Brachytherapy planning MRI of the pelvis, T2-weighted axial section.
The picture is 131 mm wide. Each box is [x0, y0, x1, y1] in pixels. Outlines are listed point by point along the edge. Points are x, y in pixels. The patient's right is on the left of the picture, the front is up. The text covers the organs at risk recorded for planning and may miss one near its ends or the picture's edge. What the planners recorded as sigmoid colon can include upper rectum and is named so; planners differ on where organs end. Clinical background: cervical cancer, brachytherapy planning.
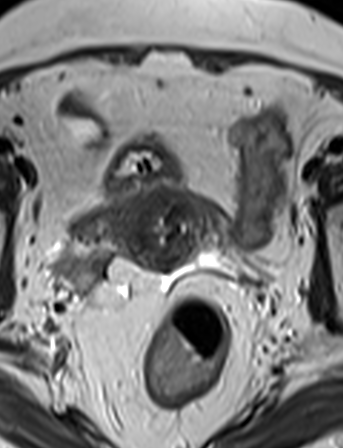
This slice includes the bladder and the rectum. The bladder measures 28 x 23 mm (width x depth).
The bladder is seen at outline 135,135 153,135 176,158 178,176 173,181 138,181 127,190 113,193 107,187 107,164.
The rectum is seen at outline 187,296 213,299 224,310 230,347 198,399 164,407 147,387 144,359 161,319.